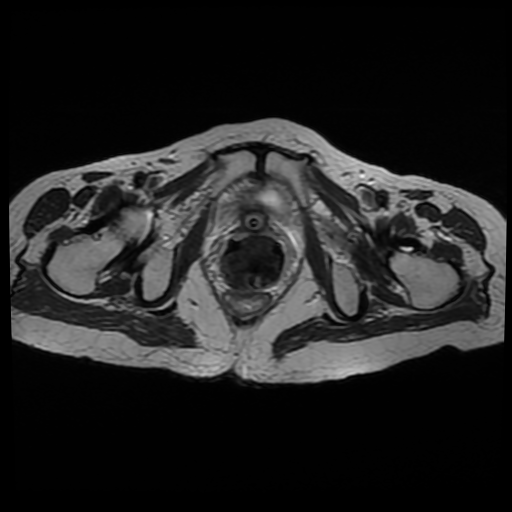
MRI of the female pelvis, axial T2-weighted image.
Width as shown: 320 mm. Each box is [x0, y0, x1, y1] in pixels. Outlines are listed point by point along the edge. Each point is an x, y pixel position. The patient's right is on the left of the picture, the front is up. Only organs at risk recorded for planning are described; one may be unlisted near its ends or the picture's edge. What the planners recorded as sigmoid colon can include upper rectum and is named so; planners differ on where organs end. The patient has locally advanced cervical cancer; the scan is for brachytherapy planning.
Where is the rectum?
Box [220, 292, 271, 314].
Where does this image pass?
This image is taken about 2 cm below the center of the femoral heads.
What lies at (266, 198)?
Urinary bladder.
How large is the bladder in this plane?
The urinary bladder is 3.1 x 1.7 cm in width and depth on this image.
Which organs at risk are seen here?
Organs at risk on this image: the urinary bladder and the rectum.